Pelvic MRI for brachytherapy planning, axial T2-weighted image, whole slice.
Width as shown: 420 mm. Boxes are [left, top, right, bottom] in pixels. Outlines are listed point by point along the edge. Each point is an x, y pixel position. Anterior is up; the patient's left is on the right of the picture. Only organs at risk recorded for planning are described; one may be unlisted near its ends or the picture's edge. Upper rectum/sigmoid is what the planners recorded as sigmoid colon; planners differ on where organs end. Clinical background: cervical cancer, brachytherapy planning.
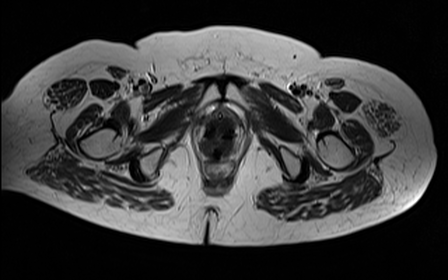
Level: about 4 cm caudal to the center of the femoral heads. The rectum is 30 x 17 mm in width and depth here.
[{"name": "rectum", "at": "box [203, 161, 234, 178]"}]